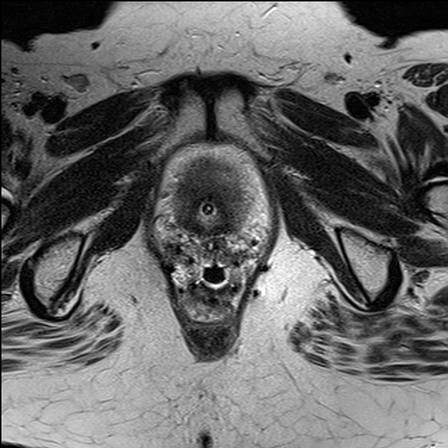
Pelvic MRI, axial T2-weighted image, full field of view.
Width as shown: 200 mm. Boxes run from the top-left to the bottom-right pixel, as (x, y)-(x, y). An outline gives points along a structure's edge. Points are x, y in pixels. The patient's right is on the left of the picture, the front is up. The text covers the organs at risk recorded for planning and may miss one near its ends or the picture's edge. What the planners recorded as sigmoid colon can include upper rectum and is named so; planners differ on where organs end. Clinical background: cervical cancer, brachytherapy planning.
Level: about 2.5 cm caudal to the center of the femoral heads. The rectum measures 22 x 14 mm (width x depth).
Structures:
- Rectum: outline (186, 291) (203, 298) (226, 303) (228, 304) (230, 311) (227, 315) (221, 318) (216, 318) (212, 321) (199, 321) (192, 317) (188, 311) (188, 307) (182, 297) (184, 293)